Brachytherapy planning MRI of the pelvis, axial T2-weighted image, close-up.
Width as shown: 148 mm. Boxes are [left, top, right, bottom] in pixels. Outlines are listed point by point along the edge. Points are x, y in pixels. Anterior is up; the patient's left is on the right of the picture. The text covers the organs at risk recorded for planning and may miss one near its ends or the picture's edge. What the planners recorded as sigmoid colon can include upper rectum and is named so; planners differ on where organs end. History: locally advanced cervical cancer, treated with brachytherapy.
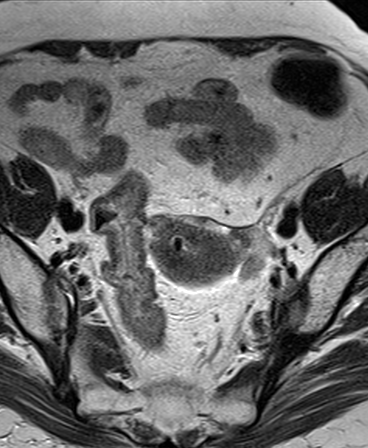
The upper rectum/sigmoid colon is seen to the patient's right of the midline.
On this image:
- Upper rectum/sigmoid colon: box [89, 169, 162, 343]